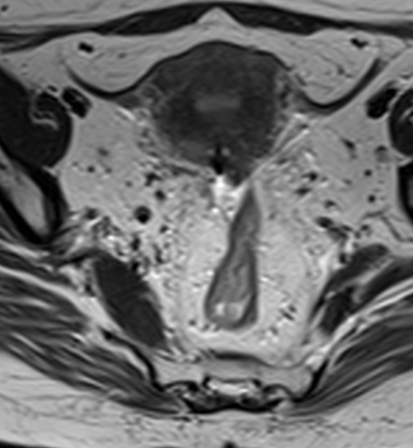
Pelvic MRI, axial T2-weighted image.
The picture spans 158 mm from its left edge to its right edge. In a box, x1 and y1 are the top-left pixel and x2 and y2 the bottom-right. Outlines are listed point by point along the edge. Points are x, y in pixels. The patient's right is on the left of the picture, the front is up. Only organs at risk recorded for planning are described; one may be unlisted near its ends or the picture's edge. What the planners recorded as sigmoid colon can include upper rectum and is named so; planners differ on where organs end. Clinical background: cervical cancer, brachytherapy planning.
Organs at risk on this slice: the upper rectum/sigmoid colon.
Upper rectum/sigmoid colon: box x1=208 y1=186 x2=263 y2=330.